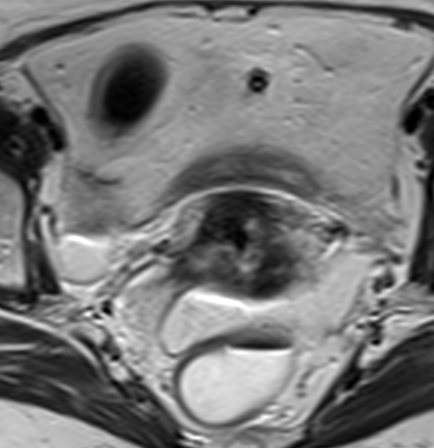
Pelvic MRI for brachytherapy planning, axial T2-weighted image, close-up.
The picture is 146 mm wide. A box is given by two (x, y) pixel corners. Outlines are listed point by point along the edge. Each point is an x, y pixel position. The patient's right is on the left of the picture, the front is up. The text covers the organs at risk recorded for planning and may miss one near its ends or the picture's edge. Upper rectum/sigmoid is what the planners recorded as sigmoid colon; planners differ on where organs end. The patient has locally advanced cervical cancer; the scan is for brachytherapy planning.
Organs at risk on this image: the bladder and the rectum. The rectum measures 4.1 x 3.3 cm (width x depth). The bladder appears as two separate parts on this slice.
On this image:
- Bladder (part 1): outline (222, 155) (278, 155) (296, 161) (317, 182) (321, 191) (317, 195) (305, 195) (262, 182) (253, 185) (201, 185) (191, 191) (185, 191) (170, 207) (161, 207) (158, 204) (191, 167)
- Bladder (part 2): box (246, 68)-(269, 91)
- Rectum: box (175, 326)-(297, 423)